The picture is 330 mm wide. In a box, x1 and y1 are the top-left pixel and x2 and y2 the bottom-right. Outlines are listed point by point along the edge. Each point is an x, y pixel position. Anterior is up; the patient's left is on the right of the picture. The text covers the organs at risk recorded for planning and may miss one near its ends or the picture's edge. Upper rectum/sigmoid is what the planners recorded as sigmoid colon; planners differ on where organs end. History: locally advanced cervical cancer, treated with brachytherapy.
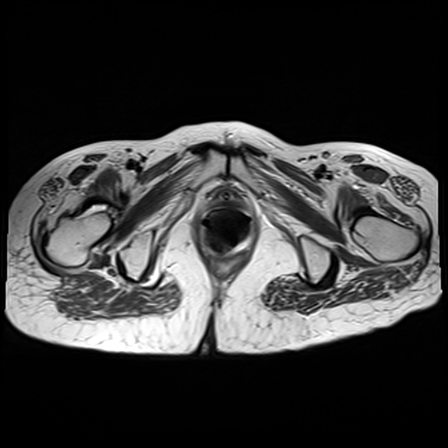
Pelvic MRI, axial T2-weighted image.
This image is taken about 3 cm below the center of the femoral heads. Organs at risk on this image: the rectum. The rectum measures 29 x 19 mm (width x depth).
Structures:
- Rectum: box x1=209 y1=252 x2=247 y2=276